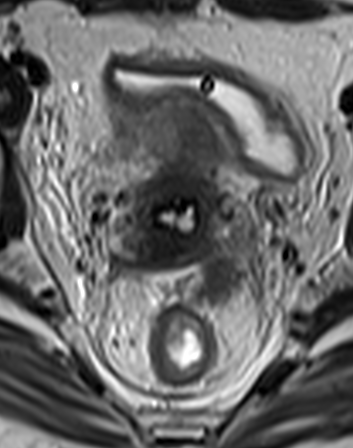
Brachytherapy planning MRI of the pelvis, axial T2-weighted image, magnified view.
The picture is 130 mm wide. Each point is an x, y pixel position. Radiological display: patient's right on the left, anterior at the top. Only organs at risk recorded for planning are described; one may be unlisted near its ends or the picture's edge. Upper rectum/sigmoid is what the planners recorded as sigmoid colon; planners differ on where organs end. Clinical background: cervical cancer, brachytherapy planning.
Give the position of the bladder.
(266, 130).
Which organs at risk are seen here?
Organs at risk on this image: the bladder and the rectum.
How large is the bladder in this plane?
The bladder measures 7.4 x 4.4 cm (width x depth).
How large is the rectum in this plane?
The rectum is 2.2 x 2.9 cm in width and depth here.
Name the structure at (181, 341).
Rectum.